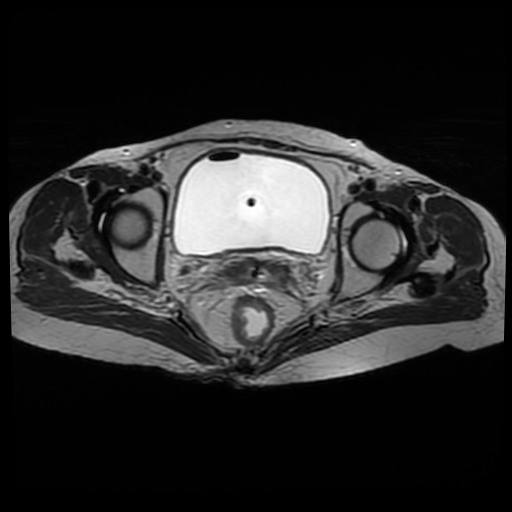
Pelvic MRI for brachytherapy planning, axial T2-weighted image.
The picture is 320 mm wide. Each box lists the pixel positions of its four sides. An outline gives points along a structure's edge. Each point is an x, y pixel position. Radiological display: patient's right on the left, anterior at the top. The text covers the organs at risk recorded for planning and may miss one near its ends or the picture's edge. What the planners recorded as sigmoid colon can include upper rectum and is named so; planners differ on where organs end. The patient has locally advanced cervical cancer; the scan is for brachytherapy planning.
Level: about 1 cm above the center of the femoral heads. The urinary bladder is 100 x 69 mm in width and depth on this image. A gap of 27 mm separates the urinary bladder from the rectum on this image.
Urinary bladder: outline (215, 147) (283, 152) (312, 164) (323, 177) (331, 201) (326, 241) (321, 250) (301, 254) (269, 248) (225, 252) (215, 257) (179, 255) (172, 243) (176, 187) (188, 165).
The rectum lies at outline (248, 295) (263, 298) (274, 311) (271, 330) (256, 345) (241, 343) (233, 331) (234, 306) (239, 298).
The right femoral head occupies outline (126, 207) (141, 210) (147, 218) (145, 234) (134, 242) (123, 242) (119, 240) (111, 230) (111, 221) (114, 214).
The left femoral head is seen at outline (370, 219) (386, 220) (395, 228) (400, 237) (400, 249) (397, 258) (382, 268) (362, 265) (356, 258) (352, 248) (352, 240) (355, 233).